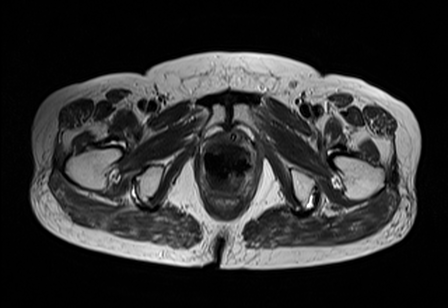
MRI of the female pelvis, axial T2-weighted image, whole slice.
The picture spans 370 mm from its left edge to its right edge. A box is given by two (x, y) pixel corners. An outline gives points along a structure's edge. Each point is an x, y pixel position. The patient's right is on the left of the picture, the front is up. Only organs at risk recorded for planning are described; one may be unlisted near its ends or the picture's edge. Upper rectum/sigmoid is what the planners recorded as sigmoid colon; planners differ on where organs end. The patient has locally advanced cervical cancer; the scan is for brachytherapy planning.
This image is taken about 2.5 cm below the center of the femoral heads. This slice includes the rectum. The rectum measures 3.0 x 2.0 cm (width x depth).
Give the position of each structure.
The rectum lies at outline (209, 193) (219, 198) (234, 198) (241, 203) (230, 216) (221, 216) (209, 203) (206, 198).